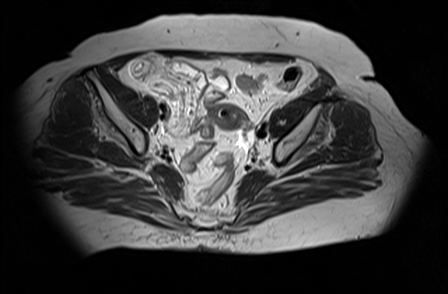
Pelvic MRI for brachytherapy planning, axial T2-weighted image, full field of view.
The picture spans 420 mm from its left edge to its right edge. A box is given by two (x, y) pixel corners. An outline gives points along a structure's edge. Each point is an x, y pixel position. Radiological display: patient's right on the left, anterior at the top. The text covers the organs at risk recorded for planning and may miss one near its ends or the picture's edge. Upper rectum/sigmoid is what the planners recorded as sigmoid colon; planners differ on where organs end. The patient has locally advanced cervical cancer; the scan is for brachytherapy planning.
This image is taken about 5 cm above the center of the femoral heads. This slice cuts the upper rectum/sigmoid in two places.
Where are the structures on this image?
The upper rectum/sigmoid (part 1) is seen at outline (206, 140) (210, 140) (213, 144) (198, 157) (195, 165) (191, 170) (185, 170) (182, 167) (182, 160) (185, 156) (199, 142).
Upper rectum/sigmoid (part 2): outline (220, 153) (230, 153) (233, 156) (233, 172) (230, 182) (213, 202) (210, 203) (200, 202) (198, 199) (198, 195) (202, 191) (206, 192) (209, 191) (223, 174) (223, 167) (216, 165) (213, 163) (213, 160).